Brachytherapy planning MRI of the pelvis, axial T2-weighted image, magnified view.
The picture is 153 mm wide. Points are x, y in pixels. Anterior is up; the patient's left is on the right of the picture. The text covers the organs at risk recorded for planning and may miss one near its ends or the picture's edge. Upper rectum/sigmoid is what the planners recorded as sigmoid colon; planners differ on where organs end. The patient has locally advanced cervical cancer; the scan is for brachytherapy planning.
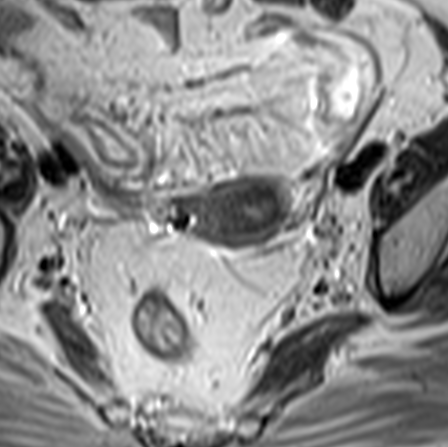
The rectum measures 18 x 24 mm (width x depth).
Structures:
- Rectum: (158, 326)